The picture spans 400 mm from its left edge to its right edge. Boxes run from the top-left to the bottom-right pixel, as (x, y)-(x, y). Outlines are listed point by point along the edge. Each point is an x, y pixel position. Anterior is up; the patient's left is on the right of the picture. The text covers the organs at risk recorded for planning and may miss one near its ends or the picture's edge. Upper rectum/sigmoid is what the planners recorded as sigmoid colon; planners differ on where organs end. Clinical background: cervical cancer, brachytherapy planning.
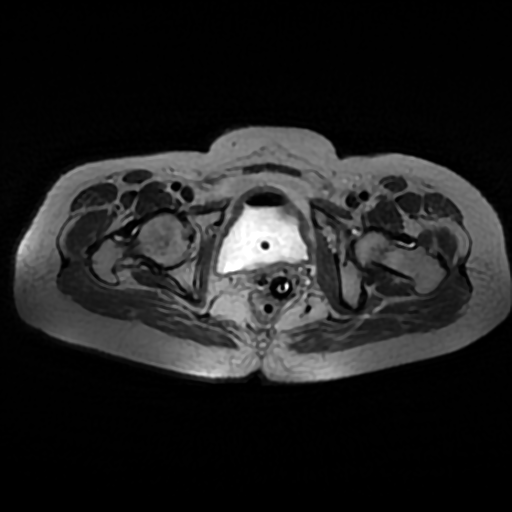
Pelvic MRI, axial T2 slice, full field of view.
This image is taken about 1.5 cm below the center of the femoral heads. The rectum measures 24 x 27 mm (width x depth). A gap of 13 mm separates the urinary bladder from the rectum on this image.
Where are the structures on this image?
The urinary bladder is seen at box (214, 186)-(312, 274).
Rectum: box (250, 289)-(280, 322).